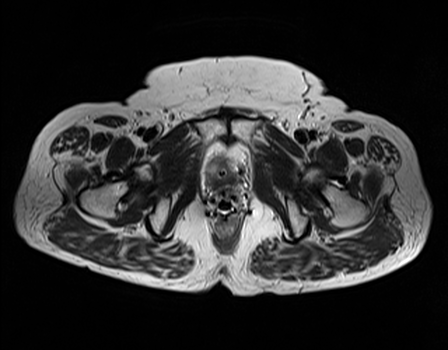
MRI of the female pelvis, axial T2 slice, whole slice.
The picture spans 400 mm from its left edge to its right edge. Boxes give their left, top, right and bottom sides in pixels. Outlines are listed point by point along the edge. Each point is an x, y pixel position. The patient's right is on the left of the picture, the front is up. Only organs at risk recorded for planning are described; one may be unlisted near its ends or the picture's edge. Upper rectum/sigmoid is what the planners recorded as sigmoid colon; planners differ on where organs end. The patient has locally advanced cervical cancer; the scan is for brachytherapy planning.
Level: about 2 cm below the center of the femoral heads. Organs at risk on this image: the rectum. The rectum is 2.5 x 1.9 cm in width and depth here.
On this image:
- Rectum: box left=214, top=217, right=241, bottom=237